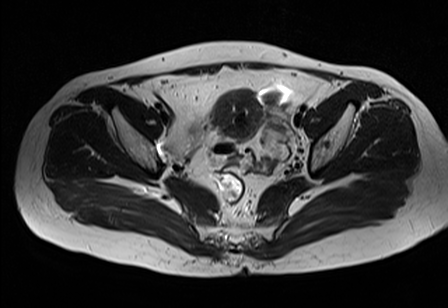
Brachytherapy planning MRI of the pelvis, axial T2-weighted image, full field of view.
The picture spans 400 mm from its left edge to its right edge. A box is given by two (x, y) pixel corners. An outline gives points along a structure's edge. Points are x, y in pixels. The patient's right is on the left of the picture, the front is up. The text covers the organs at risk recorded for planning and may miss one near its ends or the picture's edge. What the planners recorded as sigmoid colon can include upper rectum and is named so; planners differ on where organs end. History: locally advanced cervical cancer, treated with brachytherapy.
This image is taken about 4 cm cranial to the center of the femoral heads. This slice includes the upper rectum/sigmoid. The upper rectum/sigmoid lies across the midline.
The upper rectum/sigmoid occupies outline (212, 143) (233, 143) (241, 151) (242, 161) (231, 171) (244, 184) (244, 192) (233, 203) (228, 203) (221, 196) (210, 178) (206, 149).